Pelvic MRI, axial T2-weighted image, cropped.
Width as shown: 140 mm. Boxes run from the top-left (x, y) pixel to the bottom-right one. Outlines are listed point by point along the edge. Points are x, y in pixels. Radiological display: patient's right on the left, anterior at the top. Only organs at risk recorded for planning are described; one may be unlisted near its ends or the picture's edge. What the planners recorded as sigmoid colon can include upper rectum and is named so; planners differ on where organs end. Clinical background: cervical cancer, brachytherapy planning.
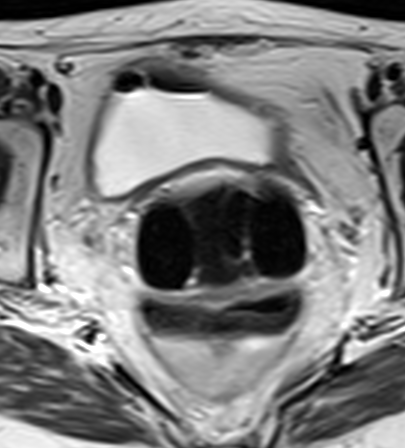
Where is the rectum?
Box (131, 289) to (309, 402).
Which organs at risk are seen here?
Organs at risk on this image: the bladder and the rectum.
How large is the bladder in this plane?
The bladder measures 73 x 47 mm (width x depth).
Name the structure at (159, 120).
Bladder.
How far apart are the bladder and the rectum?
A gap of 35 mm separates the bladder from the rectum on this image.